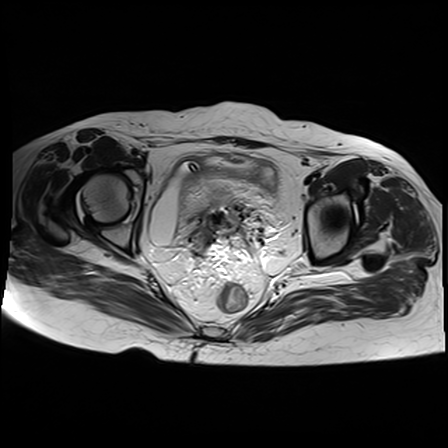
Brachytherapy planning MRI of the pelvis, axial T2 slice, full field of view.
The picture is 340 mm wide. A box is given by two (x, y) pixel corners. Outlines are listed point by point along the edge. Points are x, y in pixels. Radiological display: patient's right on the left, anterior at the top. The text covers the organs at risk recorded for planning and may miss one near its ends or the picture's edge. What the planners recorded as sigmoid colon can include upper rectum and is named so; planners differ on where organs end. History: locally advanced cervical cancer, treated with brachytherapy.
This image is taken about 0.5 cm cranial to the center of the femoral heads. Organs at risk on this image: the bladder, the rectum and the right femoral head. The bladder is 102 x 72 mm in width and depth on this image.
Positions:
- Bladder: outline (214, 153) (234, 153) (269, 161) (277, 172) (279, 191) (275, 193) (234, 174) (196, 175) (184, 186) (174, 241) (167, 247) (154, 245) (147, 237) (146, 221) (163, 182) (182, 158)
- Rectum: box (217, 283)-(247, 311)
- Right femoral head: box (84, 174)-(128, 222)